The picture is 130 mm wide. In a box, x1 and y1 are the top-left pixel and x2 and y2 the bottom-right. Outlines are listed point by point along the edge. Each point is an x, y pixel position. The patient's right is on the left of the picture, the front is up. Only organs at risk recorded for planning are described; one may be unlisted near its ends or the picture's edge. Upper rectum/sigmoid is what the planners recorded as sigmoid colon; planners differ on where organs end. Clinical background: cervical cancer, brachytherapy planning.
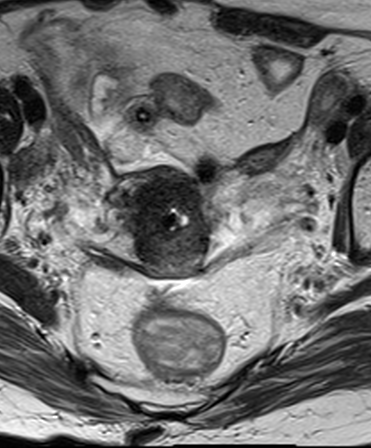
Pelvic MRI for brachytherapy planning, T2-weighted axial section, magnified view.
This slice includes the bladder and the rectum.
The bladder lies at outline 132,102 147,102 154,107 156,120 152,125 134,127 124,120 122,109 124,106.
Rectum: outline 154,307 213,322 225,336 215,366 193,375 168,375 149,366 134,348 132,329 138,318.